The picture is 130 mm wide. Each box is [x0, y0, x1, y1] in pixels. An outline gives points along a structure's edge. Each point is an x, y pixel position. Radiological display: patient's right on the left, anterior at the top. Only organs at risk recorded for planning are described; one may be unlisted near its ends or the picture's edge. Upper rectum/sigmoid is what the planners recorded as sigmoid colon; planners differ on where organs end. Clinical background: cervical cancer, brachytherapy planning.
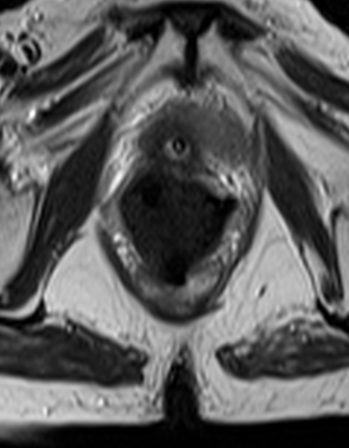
MRI of the female pelvis, T2-weighted axial section, magnified view.
This slice includes the bladder and the rectum. The bladder is 4.0 x 2.4 cm in width and depth on this image. The rectum is 3.3 x 1.9 cm in width and depth here.
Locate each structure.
The bladder occupies box [141, 97, 249, 161].
The rectum lies at box [135, 264, 222, 313].